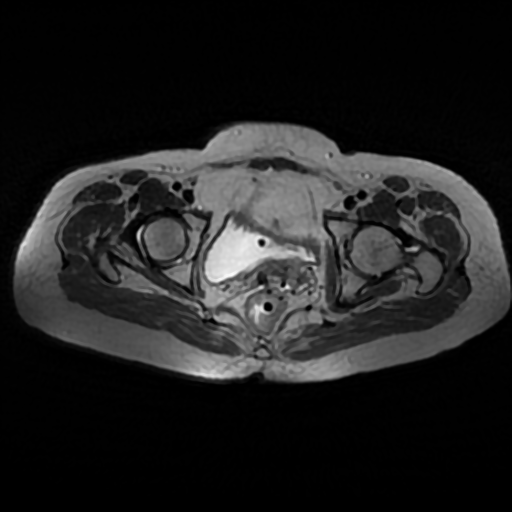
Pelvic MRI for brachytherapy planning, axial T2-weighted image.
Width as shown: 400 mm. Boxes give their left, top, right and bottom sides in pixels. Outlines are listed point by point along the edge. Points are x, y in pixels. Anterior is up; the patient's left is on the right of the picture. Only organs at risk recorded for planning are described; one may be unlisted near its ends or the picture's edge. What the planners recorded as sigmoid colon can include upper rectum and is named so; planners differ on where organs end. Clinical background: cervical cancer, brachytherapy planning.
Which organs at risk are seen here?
Organs at risk on this image: the urinary bladder, the rectum and the right femoral head.
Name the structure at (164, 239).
Right femoral head.
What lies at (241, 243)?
Urinary bladder.
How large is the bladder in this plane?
The urinary bladder measures 9.2 x 6.0 cm (width x depth).
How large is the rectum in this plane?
The rectum measures 3.4 x 3.4 cm (width x depth).
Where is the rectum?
Box left=243, top=289, right=286, bottom=332.